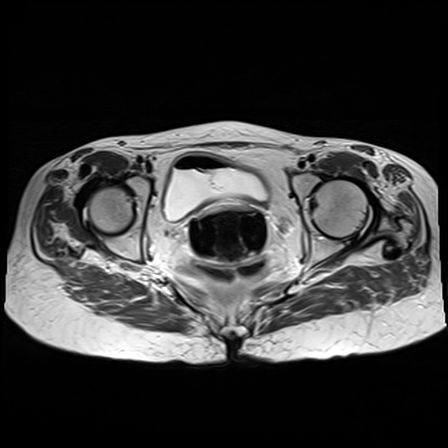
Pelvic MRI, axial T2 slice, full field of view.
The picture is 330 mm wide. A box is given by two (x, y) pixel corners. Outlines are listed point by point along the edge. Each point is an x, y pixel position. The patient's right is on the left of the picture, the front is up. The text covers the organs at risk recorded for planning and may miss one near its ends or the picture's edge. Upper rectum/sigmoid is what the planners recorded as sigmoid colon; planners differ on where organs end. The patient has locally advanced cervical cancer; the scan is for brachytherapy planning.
Level: about 1 cm cranial to the center of the femoral heads. Organs at risk on this image: the urinary bladder, the rectum and both femoral heads. The urinary bladder is 79 x 52 mm in width and depth on this image. A gap of 32 mm separates the urinary bladder from the rectum on this image.
Urinary bladder: outline (185, 153) (213, 153) (254, 170) (268, 186) (268, 207) (262, 209) (242, 199) (230, 198) (203, 203) (175, 221) (165, 220) (163, 198) (167, 178) (174, 161).
The rectum occupies outline (259, 255) (268, 256) (270, 263) (269, 272) (248, 291) (241, 301) (234, 304) (217, 303) (210, 293) (199, 286) (188, 273) (189, 265) (193, 261) (202, 263) (240, 265).
The right femoral head occupies outline (108, 188) (123, 189) (132, 199) (130, 217) (118, 231) (114, 233) (100, 230) (91, 217) (91, 207) (95, 195).
The left femoral head is seen at outline (336, 181) (356, 185) (368, 199) (368, 209) (360, 226) (347, 234) (326, 233) (314, 220) (317, 192).